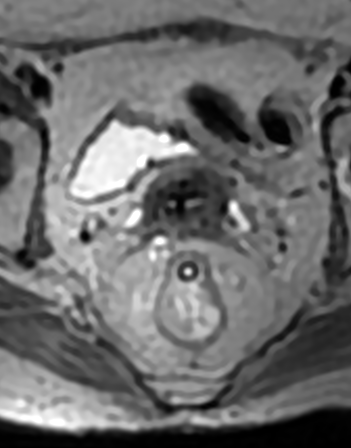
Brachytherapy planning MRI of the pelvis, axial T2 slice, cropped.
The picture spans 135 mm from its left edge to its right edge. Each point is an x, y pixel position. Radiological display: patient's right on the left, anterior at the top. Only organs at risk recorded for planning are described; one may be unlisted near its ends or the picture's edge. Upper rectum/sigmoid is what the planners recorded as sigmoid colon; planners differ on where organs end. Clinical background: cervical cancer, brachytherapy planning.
Organs at risk on this slice: the urinary bladder and the rectum.
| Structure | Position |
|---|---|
| urinary bladder | (278, 151) |
| rectum | (188, 310) |